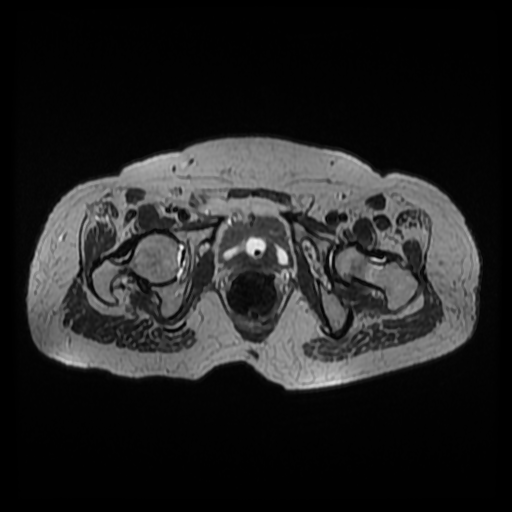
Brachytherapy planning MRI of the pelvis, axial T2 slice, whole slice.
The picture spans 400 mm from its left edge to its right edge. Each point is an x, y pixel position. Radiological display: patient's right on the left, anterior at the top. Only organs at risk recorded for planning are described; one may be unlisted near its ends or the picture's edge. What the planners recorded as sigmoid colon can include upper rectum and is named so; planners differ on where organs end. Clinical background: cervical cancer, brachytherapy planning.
This image is taken about 1.5 cm caudal to the center of the femoral heads. The urinary bladder is 5.7 x 4.0 cm in width and depth on this image.
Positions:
- Urinary bladder: (241, 240)